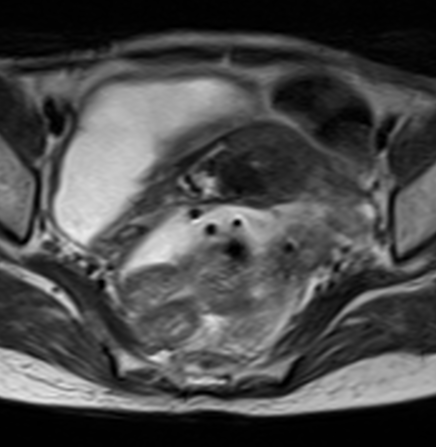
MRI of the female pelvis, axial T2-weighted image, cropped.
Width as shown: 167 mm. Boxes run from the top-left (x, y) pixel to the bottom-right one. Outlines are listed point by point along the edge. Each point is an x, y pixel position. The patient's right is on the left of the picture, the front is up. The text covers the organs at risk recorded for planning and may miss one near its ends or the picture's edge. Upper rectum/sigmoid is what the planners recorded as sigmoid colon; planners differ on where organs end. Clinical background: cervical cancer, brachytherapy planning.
Organs at risk on this slice: the bladder and the upper rectum/sigmoid colon. The upper rectum/sigmoid colon is seen across the midline.
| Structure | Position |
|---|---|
| bladder | box (50, 71) to (259, 249) |
| upper rectum/sigmoid colon | outline 321,223 341,225 341,243 276,293 220,314 175,344 150,344 129,326 124,291 134,273 220,253 256,253 |